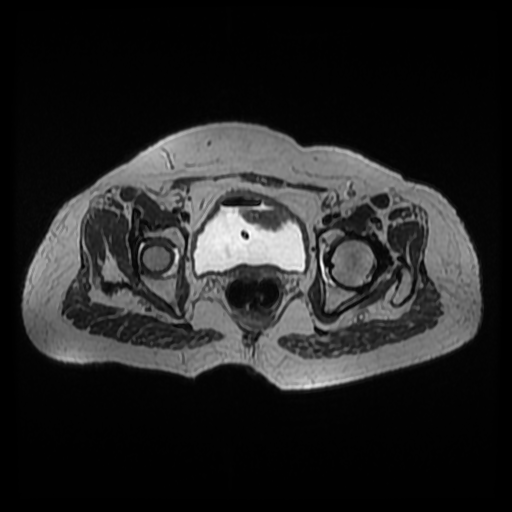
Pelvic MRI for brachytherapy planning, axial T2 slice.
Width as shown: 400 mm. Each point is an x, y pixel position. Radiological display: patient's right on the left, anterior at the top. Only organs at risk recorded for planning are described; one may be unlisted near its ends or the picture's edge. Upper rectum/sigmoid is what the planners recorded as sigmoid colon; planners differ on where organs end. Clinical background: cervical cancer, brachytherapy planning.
Level: near the widest part of the femoral heads. This slice includes the bladder and both femoral heads.
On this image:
- Bladder: (244, 228)
- Right femoral head: (155, 258)
- Left femoral head: (351, 267)